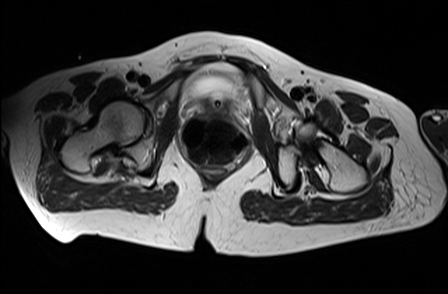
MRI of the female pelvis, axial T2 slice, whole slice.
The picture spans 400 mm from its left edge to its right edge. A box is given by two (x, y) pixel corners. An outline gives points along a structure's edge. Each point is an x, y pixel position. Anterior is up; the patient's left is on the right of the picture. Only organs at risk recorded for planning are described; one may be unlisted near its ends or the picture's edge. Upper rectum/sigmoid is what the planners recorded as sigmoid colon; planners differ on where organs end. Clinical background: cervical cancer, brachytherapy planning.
Level: about 2 cm below the center of the femoral heads. The bladder is 4.1 x 2.4 cm in width and depth on this image.
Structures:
- Bladder: box (188, 71)-(233, 97)
- Rectum: box (200, 167)-(226, 184)